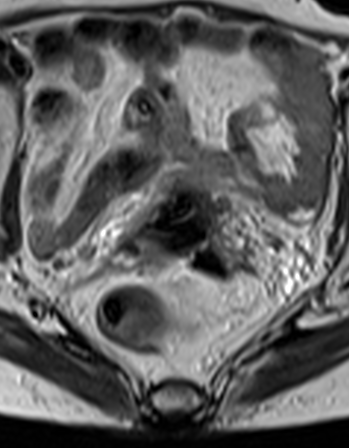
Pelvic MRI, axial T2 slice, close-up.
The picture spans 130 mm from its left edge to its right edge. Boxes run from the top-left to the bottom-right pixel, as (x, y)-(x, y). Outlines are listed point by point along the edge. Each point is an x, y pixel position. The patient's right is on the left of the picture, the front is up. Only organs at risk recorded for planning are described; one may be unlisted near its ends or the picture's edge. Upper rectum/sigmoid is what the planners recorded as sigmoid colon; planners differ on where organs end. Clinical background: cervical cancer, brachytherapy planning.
This slice includes the bladder and the rectum.
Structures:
- Bladder: outline (136, 92) (145, 92) (160, 104) (160, 118) (154, 124) (130, 124) (124, 118) (124, 104)
- Rectum: outline (121, 286) (145, 286) (163, 304) (165, 333) (154, 354) (124, 348) (98, 330) (98, 301)